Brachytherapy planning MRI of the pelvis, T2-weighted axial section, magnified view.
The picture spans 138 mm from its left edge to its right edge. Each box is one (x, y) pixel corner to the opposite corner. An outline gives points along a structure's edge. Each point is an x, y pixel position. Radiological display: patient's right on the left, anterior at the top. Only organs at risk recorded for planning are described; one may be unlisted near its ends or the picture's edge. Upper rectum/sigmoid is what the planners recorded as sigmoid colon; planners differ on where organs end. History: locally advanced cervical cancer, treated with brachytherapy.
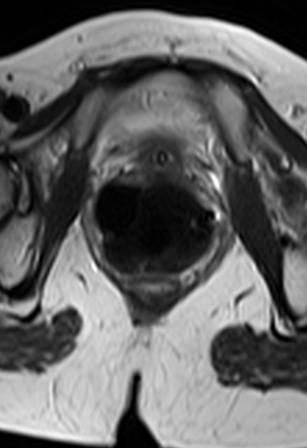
The rectum is 20 x 15 mm in width and depth here.
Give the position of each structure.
Rectum: box (131, 278) to (174, 310).